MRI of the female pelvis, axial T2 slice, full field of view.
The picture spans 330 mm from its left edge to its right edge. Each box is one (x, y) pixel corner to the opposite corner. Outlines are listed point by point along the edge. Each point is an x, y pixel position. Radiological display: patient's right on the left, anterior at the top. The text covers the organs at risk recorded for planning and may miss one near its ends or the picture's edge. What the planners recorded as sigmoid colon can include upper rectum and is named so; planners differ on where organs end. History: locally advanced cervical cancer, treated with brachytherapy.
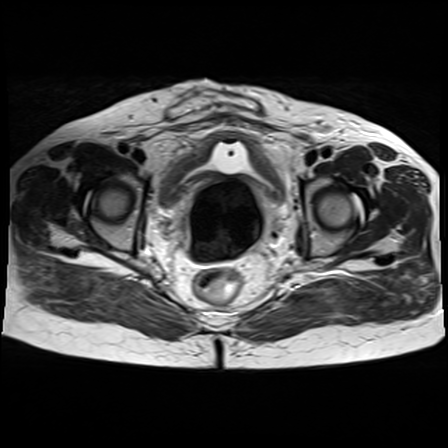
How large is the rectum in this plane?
The rectum is 36 x 29 mm in width and depth here.
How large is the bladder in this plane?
The urinary bladder measures 94 x 57 mm (width x depth).
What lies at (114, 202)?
Right femoral head.
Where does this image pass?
Level: about 1 cm above the center of the femoral heads.
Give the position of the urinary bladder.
Outline 214,133 244,133 255,139 266,163 284,188 283,199 272,198 259,181 247,174 212,172 185,188 170,207 161,207 158,203 161,175 185,151 199,146.
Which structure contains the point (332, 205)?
Left femoral head.